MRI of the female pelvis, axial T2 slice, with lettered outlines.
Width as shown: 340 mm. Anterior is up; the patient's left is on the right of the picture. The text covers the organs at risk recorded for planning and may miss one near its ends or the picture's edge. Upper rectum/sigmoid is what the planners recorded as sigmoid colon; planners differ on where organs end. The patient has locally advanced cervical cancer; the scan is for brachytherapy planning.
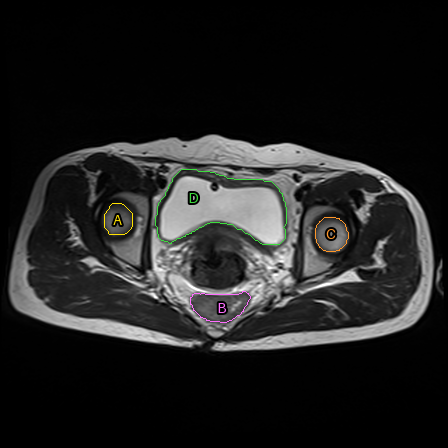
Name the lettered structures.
A: right femoral head
B: rectum
C: left femoral head
D: bladder
Level: about 1.5 cm above the center of the femoral heads.